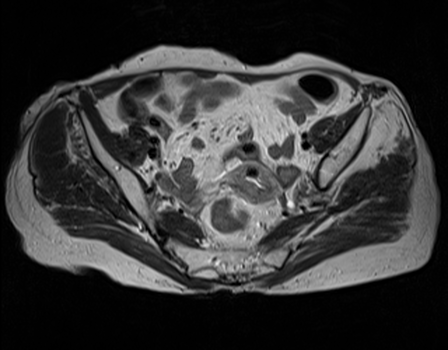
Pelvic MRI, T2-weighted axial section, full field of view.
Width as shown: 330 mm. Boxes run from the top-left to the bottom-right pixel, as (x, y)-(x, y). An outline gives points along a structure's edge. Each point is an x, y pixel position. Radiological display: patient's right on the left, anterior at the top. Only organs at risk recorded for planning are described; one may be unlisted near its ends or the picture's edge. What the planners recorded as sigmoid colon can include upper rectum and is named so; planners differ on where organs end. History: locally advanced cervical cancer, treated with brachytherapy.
The slice passes about 5 cm cranial to the center of the femoral heads. Organs at risk on this slice: the upper rectum/sigmoid.
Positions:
- Upper rectum/sigmoid: outline (219, 199) (228, 205) (228, 217) (241, 226) (238, 230) (220, 230) (213, 223) (213, 206)